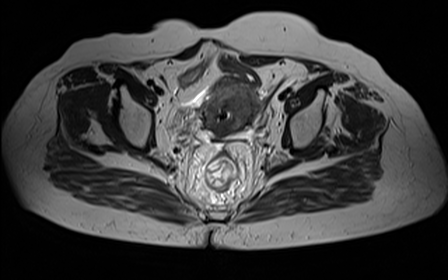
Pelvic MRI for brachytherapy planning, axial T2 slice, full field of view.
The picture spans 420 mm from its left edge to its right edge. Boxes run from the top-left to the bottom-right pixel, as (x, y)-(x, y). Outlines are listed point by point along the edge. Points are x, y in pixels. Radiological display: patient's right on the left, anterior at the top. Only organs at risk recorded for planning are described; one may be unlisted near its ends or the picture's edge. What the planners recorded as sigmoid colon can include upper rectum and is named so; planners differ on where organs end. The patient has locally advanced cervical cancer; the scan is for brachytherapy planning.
The slice passes about 2.5 cm above the center of the femoral heads. The urinary bladder is 4.1 x 3.3 cm in width and depth on this image.
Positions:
- Urinary bladder: outline (221, 53) (230, 53) (240, 65) (252, 69) (258, 74) (261, 84) (256, 87) (251, 84) (245, 77) (221, 70) (219, 67) (219, 56)
- Rectum: outline (223, 150) (226, 150) (237, 164) (238, 172) (224, 192) (216, 192) (206, 184) (206, 165)